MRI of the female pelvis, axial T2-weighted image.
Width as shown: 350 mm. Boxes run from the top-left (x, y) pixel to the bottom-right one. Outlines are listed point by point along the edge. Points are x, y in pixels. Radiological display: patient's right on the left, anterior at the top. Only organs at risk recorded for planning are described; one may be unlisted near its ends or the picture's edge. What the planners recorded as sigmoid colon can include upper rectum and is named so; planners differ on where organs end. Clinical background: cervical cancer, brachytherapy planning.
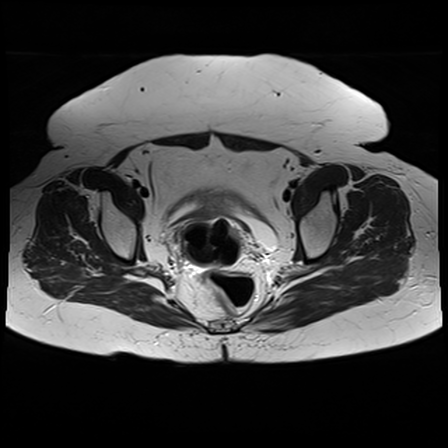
This image is taken about 3 cm above the center of the femoral heads. This slice includes the urinary bladder and the rectum. The urinary bladder is 90 x 49 mm in width and depth on this image. The rectum is 46 x 35 mm in width and depth here.
[{"name": "urinary bladder", "at": "outline 198,191 238,196 262,214 277,233 279,248 273,252 265,252 234,217 224,214 213,217 200,214 179,219 167,226 170,212 184,198"}, {"name": "rectum", "at": "outline 207,270 248,273 254,277 255,293 251,303 242,312 230,314 220,307 209,286 199,282 198,279 200,273"}]